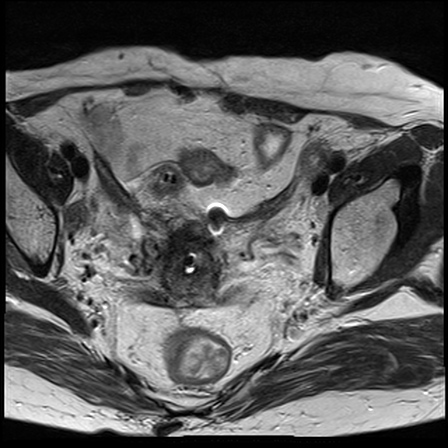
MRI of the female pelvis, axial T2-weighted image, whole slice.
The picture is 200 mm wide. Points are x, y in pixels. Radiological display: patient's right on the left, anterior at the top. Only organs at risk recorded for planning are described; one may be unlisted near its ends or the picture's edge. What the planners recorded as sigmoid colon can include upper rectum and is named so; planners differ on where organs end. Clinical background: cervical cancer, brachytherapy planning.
This image is taken about 2.5 cm above the center of the femoral heads. The urinary bladder measures 1.6 x 1.4 cm (width x depth). The rectum measures 2.9 x 2.6 cm (width x depth).
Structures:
- Urinary bladder: (165, 182)
- Rectum: (195, 356)